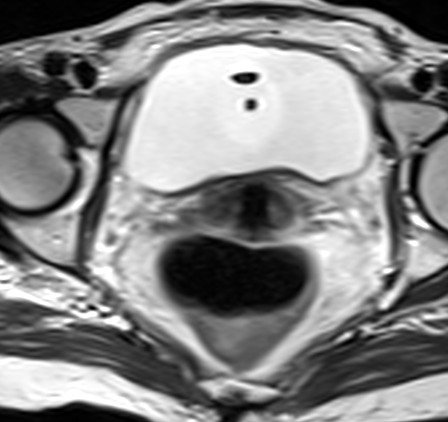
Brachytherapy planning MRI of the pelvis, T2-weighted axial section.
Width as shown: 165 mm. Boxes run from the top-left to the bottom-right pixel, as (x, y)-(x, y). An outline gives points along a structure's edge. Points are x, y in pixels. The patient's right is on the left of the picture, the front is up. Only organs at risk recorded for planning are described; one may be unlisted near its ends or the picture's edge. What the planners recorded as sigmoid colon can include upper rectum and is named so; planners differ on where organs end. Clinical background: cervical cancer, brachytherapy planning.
The rectum is 6.0 x 4.8 cm in width and depth here.
Urinary bladder: box (120, 39)-(379, 189).
The rectum occupies box (157, 235)-(318, 365).